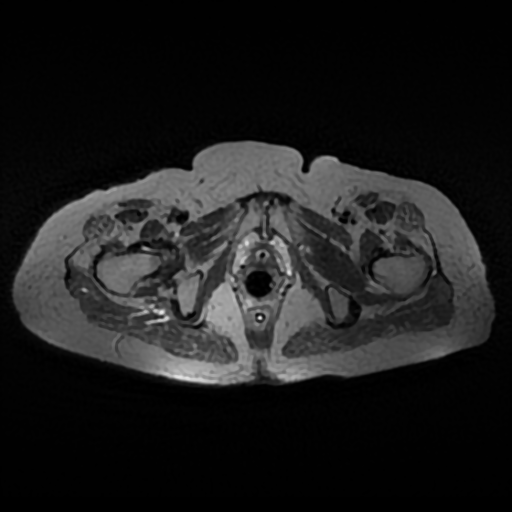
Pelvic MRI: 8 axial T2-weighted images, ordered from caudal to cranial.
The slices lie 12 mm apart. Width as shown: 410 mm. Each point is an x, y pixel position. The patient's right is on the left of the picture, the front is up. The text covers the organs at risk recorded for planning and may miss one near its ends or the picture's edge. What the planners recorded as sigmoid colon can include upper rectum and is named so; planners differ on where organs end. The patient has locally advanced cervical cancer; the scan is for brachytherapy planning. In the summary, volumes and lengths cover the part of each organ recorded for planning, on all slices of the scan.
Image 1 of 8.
The slice passes about 2.5 cm below the center of the femoral heads. Points: rectum (259, 316). The rectum measures 18 x 20 mm (width x depth).
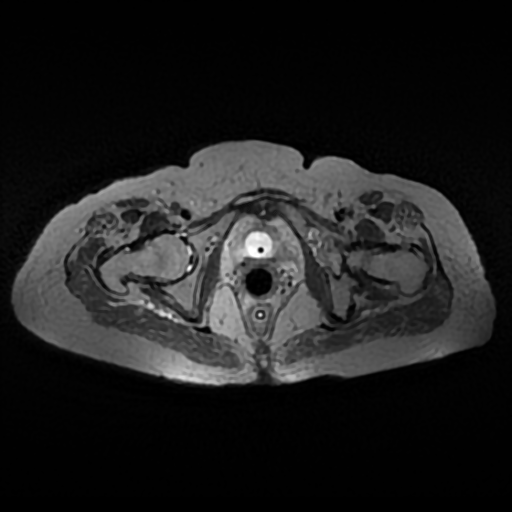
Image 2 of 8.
This image is taken about 1.5 cm caudal to the center of the femoral heads. Points: urinary bladder (253, 238), rectum (259, 315). The urinary bladder and the rectum lie 34 mm apart at their closest.
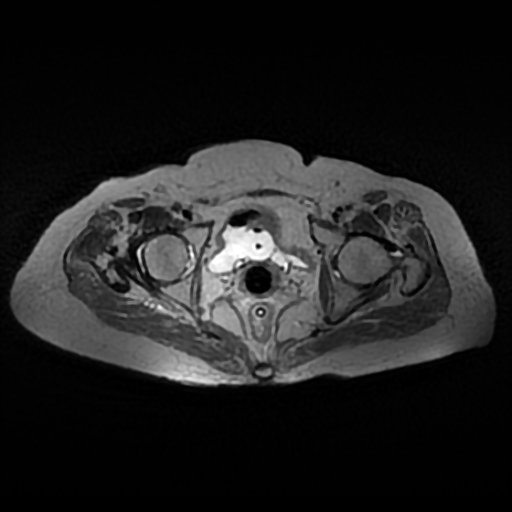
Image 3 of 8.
This image is taken near the widest part of the femoral heads. Points: urinary bladder (250, 234), rectum (259, 317), right femoral head (166, 256), left femoral head (362, 259).
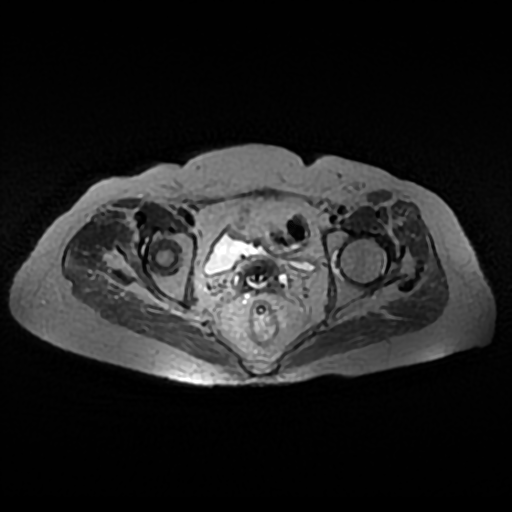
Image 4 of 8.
Level: about 1 cm cranial to the center of the femoral heads. Points: urinary bladder (232, 247), rectum (264, 325), right femoral head (164, 258), left femoral head (363, 260). The urinary bladder and the rectum lie 31 mm apart at their closest.
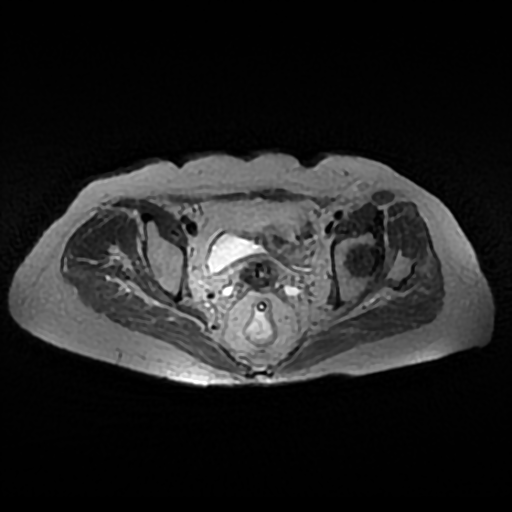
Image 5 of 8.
Level: about 2 cm cranial to the center of the femoral heads. Points: urinary bladder (297, 252), rectum (260, 330).
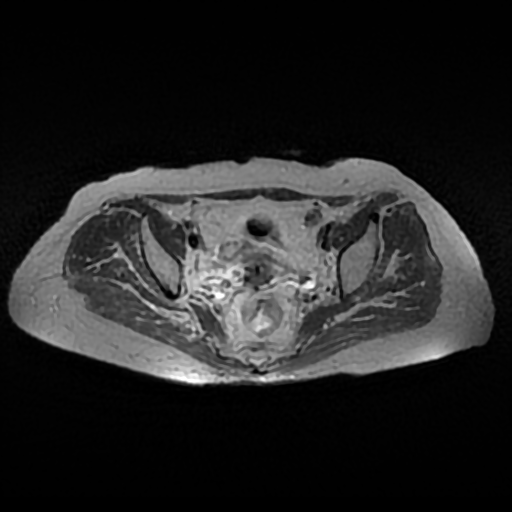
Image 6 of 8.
The slice passes about 3.5 cm cranial to the center of the femoral heads. Points: urinary bladder (228, 250), rectum (260, 313).
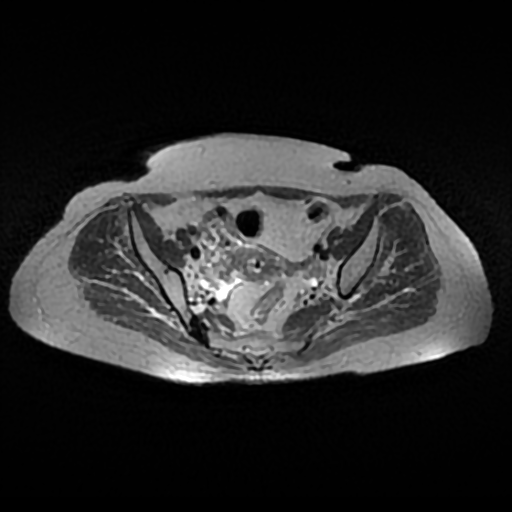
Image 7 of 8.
This image is taken about 4.5 cm above the center of the femoral heads. Points: upper rectum/sigmoid (275, 295). The upper rectum/sigmoid is seen across the midline.
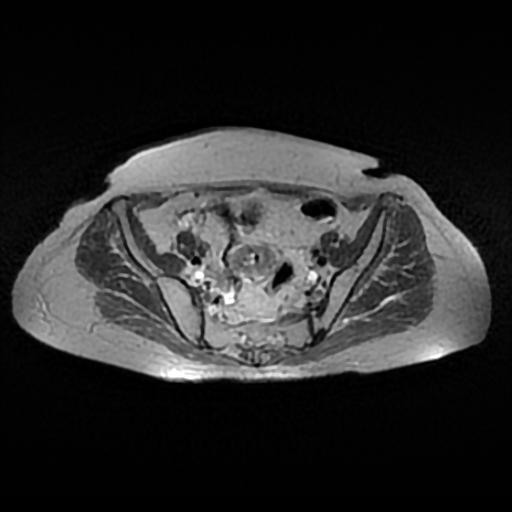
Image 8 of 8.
Level: about 6 cm above the center of the femoral heads. Points: upper rectum/sigmoid (285, 275). The upper rectum/sigmoid is seen to the patient's left of the midline.
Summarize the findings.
- Urinary bladder, as recorded: about 105 mL, 5.4 cm tall.
- Rectum, recorded part: about 38 mL over 6.9 cm.
- The recorded part of the upper rectum/sigmoid is 2.1 cm tall, about 14 mL.
- The rectum is deepest on image 5 (39 mm front to back).
- The femoral heads are widest near image 3.